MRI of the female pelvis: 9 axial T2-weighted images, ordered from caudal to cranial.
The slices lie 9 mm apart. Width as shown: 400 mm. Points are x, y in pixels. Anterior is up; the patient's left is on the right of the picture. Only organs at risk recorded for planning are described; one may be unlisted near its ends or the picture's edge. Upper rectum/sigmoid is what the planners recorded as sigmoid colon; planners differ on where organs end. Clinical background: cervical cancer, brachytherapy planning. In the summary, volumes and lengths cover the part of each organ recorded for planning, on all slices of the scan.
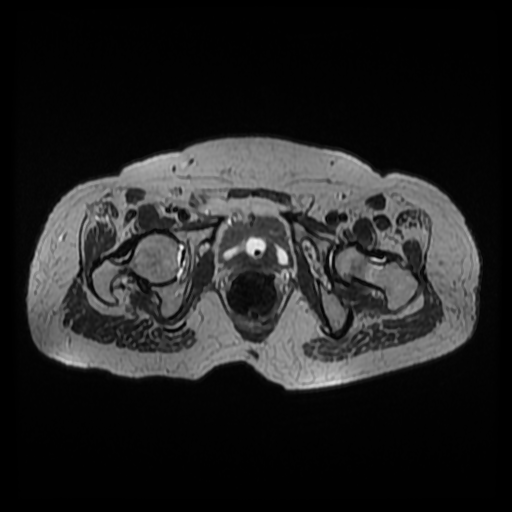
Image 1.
The slice passes about 1.5 cm below the center of the femoral heads. Points: urinary bladder (241, 240).
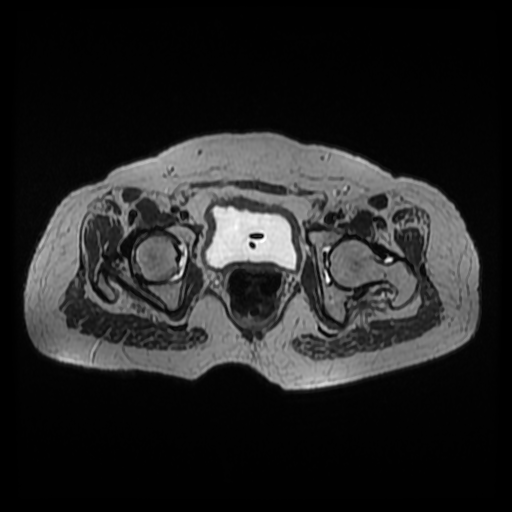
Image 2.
Level: about 0.5 cm below the center of the femoral heads. Points: urinary bladder (233, 224), right femoral head (156, 256).
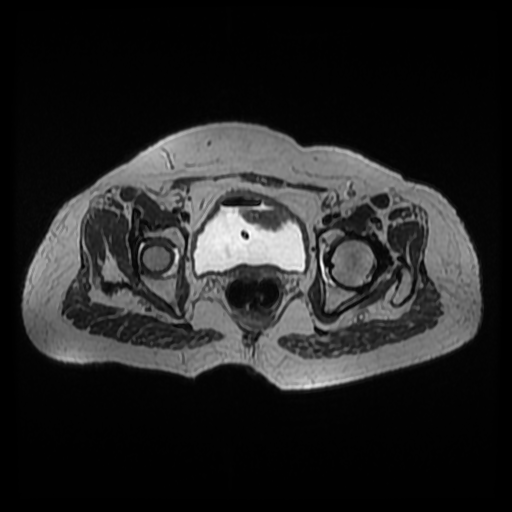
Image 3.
Level: near the widest part of the femoral heads. Points: urinary bladder (244, 228), right femoral head (155, 258), left femoral head (351, 267).
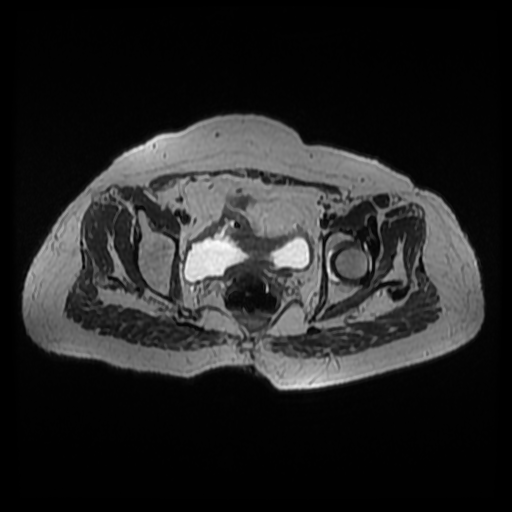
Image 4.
This image is taken about 1.5 cm above the center of the femoral heads. Points: urinary bladder (218, 251), rectum (253, 324), left femoral head (350, 263).
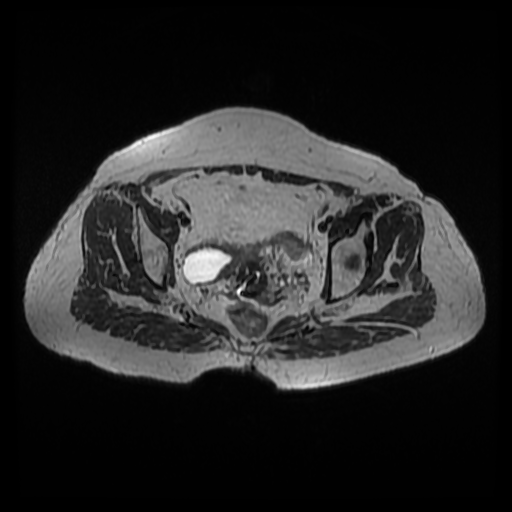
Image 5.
This image is taken about 2 cm above the center of the femoral heads. Points: urinary bladder (206, 262), rectum (249, 322). The urinary bladder is 99 x 41 mm in width and depth on this image.
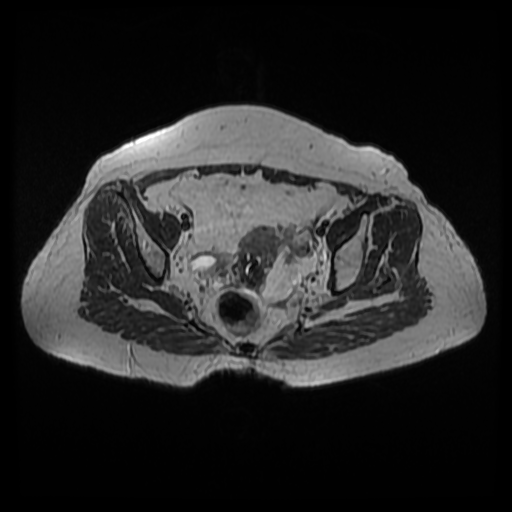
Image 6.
Level: about 3 cm cranial to the center of the femoral heads. Points: urinary bladder (208, 261), rectum (239, 311). The rectum measures 34 x 39 mm (width x depth).
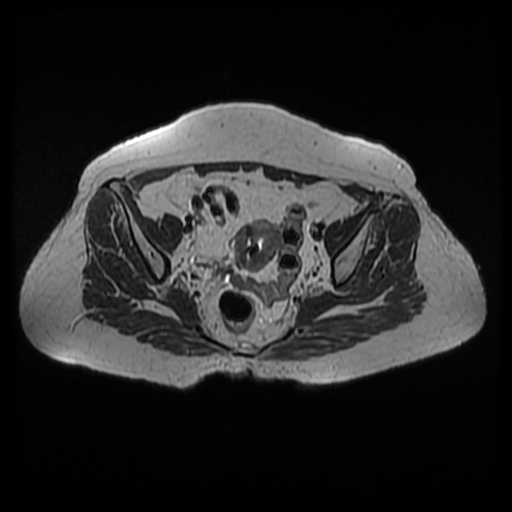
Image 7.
Level: about 4 cm above the center of the femoral heads. Points: upper rectum/sigmoid colon (237, 311). The upper rectum/sigmoid colon lies across the midline.
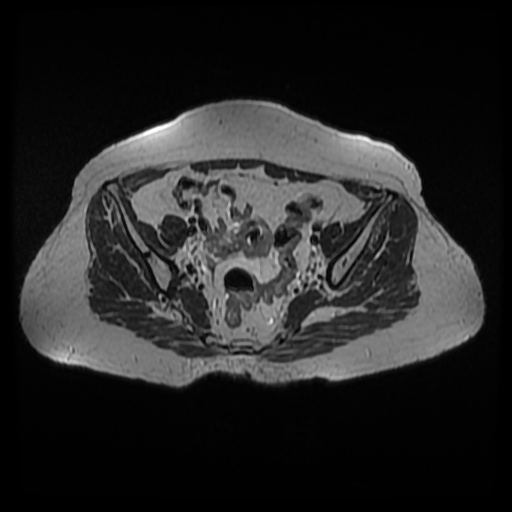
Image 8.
This image is taken about 5 cm cranial to the center of the femoral heads. Points: upper rectum/sigmoid colon (241, 288). The upper rectum/sigmoid colon is seen across the midline.
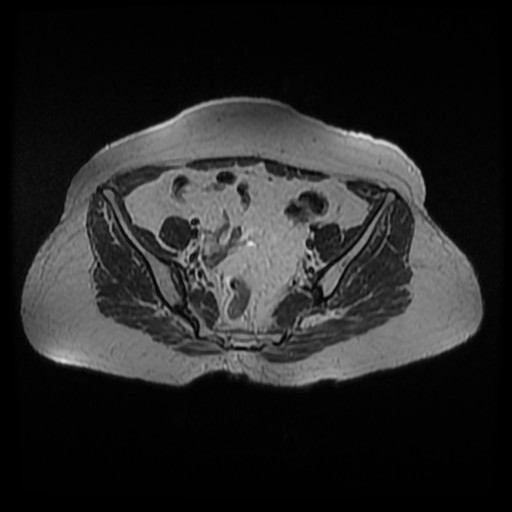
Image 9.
Level: about 6 cm cranial to the center of the femoral heads. Points: upper rectum/sigmoid colon (238, 301). The upper rectum/sigmoid colon lies to the patient's right of the midline.
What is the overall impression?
- Urinary bladder, as recorded: about 143 mL, 5.5 cm tall.
- Rectum, recorded part: about 20 mL over 3.8 cm.
- The recorded part of the upper rectum/sigmoid colon is 2.2 cm tall, about 38 mL.
- The rectum is deepest on image 6 (39 mm front to back).
- The femoral heads are widest near image 3.